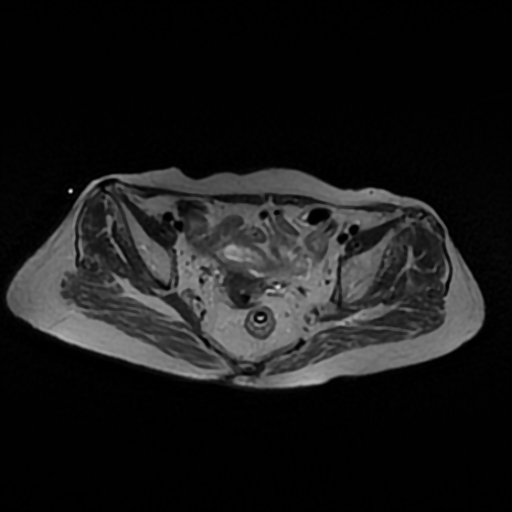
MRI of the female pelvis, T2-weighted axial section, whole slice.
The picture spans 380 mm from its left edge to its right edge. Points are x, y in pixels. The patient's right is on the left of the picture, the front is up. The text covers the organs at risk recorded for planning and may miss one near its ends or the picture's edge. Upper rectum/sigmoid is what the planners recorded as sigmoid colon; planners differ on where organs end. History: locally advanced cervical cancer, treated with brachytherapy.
The slice passes about 3 cm above the center of the femoral heads. The urinary bladder is 24 x 36 mm in width and depth on this image.
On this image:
- Urinary bladder: (278, 239)
- Rectum: (259, 322)